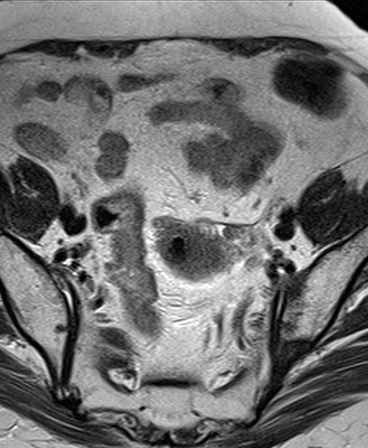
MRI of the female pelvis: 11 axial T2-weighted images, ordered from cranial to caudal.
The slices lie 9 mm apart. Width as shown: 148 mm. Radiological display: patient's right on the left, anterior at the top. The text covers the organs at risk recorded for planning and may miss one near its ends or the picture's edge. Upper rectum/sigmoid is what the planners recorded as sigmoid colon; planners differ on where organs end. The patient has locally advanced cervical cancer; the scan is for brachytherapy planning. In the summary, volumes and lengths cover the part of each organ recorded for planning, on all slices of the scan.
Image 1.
This slice includes the upper rectum/sigmoid. The upper rectum/sigmoid lies to the patient's right of the midline.
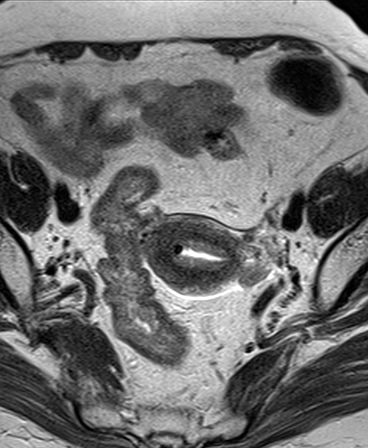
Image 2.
This slice includes the upper rectum/sigmoid. The upper rectum/sigmoid is seen to the patient's right of the midline.
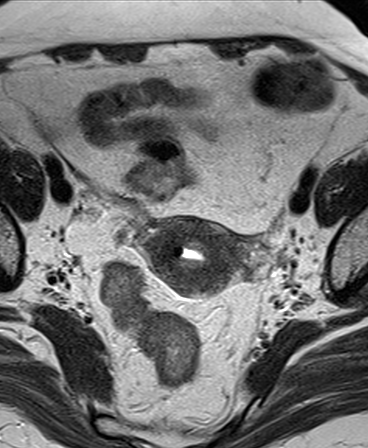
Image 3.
Organs at risk on this slice: the upper rectum/sigmoid.
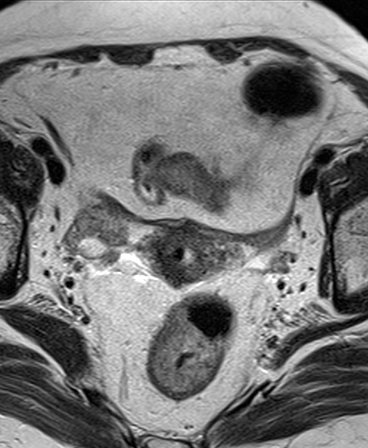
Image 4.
Organs at risk on this image: the rectum. The rectum measures 3.6 x 4.3 cm (width x depth).
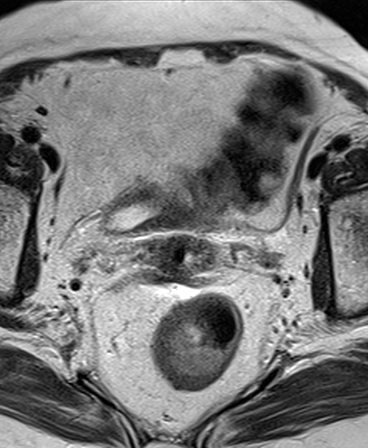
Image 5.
Organs at risk on this slice: the urinary bladder and the rectum. The rectum is 3.7 x 4.1 cm in width and depth here.
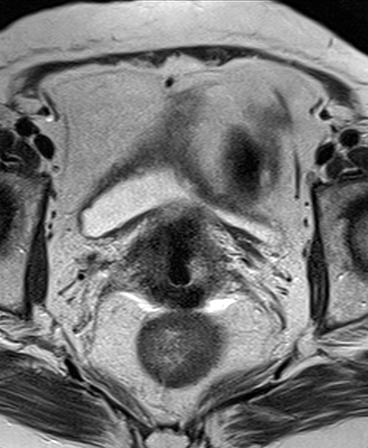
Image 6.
Organs at risk on this slice: the urinary bladder and the rectum. The urinary bladder measures 8.3 x 6.2 cm (width x depth). The rectum is 3.3 x 3.0 cm in width and depth here.
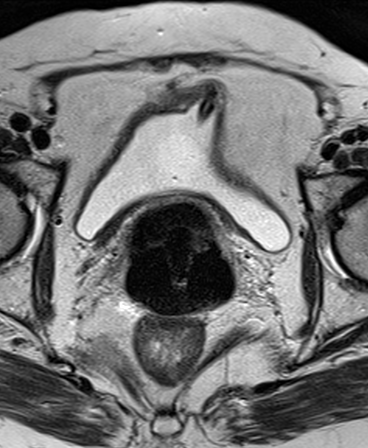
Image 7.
Organs at risk on this slice: the urinary bladder and the rectum. The urinary bladder is 8.8 x 7.1 cm in width and depth on this image. A gap of 38 mm separates the urinary bladder from the rectum on this image.
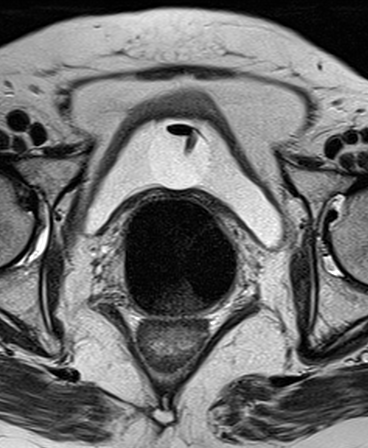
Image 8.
This slice includes the urinary bladder and the rectum. The urinary bladder measures 8.4 x 6.6 cm (width x depth). The rectum measures 3.0 x 2.1 cm (width x depth). A gap of 37 mm separates the urinary bladder from the rectum on this image.
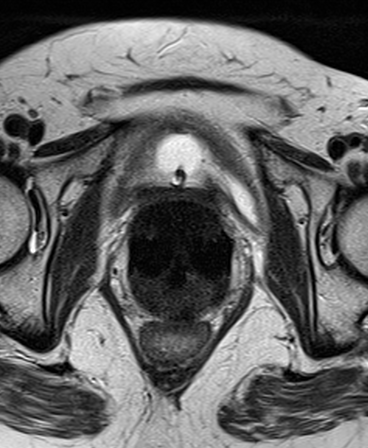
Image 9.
This slice includes the urinary bladder and the rectum. The urinary bladder is 6.2 x 4.9 cm in width and depth on this image. The rectum is 2.9 x 1.8 cm in width and depth here.
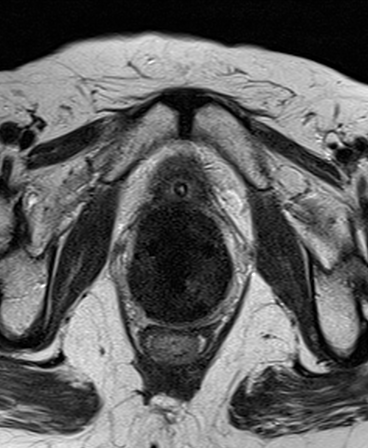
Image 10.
Organs at risk on this image: the rectum.
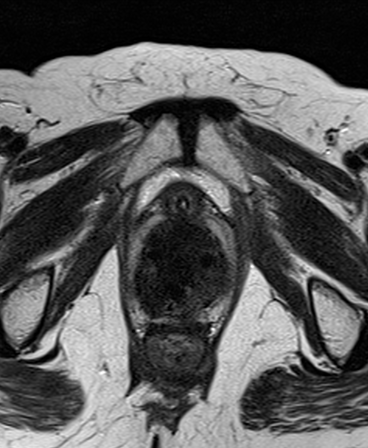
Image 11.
This slice includes the rectum. The rectum is 2.4 x 2.3 cm in width and depth here.
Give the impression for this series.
The urinary bladder takes up about 83 mL and is 4.5 cm tall as recorded. The recorded part of the rectum is 7.5 cm tall, about 51 mL. Upper rectum/sigmoid, recorded part: about 29 mL over 2.4 cm in height. The rectum is deepest on image 4 (43 mm front to back).